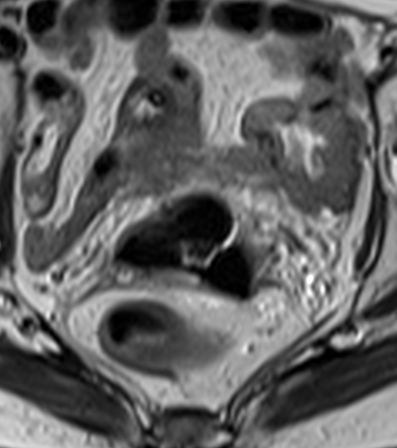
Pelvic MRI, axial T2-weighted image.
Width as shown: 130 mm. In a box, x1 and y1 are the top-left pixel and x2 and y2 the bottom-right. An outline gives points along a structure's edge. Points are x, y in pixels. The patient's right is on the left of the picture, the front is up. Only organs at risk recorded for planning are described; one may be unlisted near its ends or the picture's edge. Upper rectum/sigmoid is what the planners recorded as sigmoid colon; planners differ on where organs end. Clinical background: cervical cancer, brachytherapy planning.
A gap of 55 mm separates the urinary bladder from the rectum on this image.
The urinary bladder occupies outline 138,78 165,85 172,92 172,118 142,132 125,132 118,125 118,115 128,88.
The rectum lies at outline 118,299 158,299 195,322 212,322 232,336 232,356 212,373 185,376 125,366 98,346 98,322.